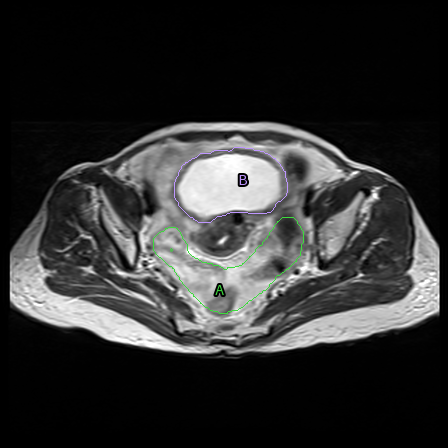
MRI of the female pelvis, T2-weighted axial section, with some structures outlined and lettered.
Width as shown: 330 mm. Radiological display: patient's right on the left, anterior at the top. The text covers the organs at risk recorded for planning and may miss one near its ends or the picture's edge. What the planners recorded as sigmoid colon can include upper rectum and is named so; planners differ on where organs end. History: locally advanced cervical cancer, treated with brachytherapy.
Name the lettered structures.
A: upper rectum/sigmoid
B: urinary bladder
This image is taken about 4 cm above the center of the femoral heads. The urinary bladder is 8.5 x 5.6 cm in width and depth on this image. The upper rectum/sigmoid is seen across the midline. The upper rectum/sigmoid comes within 9 mm of the urinary bladder.